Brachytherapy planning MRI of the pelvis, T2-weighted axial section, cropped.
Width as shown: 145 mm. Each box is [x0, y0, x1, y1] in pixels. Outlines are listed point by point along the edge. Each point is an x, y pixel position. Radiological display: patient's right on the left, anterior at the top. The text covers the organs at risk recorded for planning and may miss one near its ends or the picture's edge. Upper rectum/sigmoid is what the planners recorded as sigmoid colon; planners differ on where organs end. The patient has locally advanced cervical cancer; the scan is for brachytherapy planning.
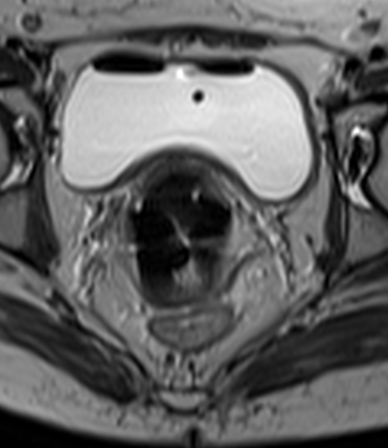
The urinary bladder is 9.6 x 6.0 cm in width and depth on this image. A gap of 41 mm separates the urinary bladder from the rectum on this image.
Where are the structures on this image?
Urinary bladder: outline 105,47 157,56 261,60 288,73 310,105 310,180 291,200 265,203 232,167 200,151 174,148 148,151 109,183 73,187 63,177 60,112 73,92 73,76.
The rectum is seen at outline 203,307 229,307 235,314 235,320 209,343 180,346 151,330 151,320 157,314 180,314.